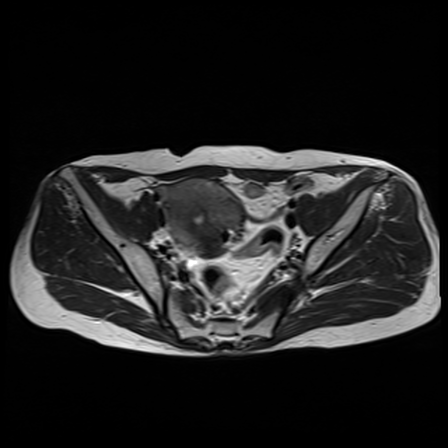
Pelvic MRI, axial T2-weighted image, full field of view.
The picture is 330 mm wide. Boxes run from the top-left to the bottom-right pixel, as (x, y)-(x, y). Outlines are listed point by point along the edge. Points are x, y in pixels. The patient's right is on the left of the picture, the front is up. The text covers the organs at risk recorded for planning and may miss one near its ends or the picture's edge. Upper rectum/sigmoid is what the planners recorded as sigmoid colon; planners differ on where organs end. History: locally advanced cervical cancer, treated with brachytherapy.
The slice passes about 5 cm cranial to the center of the femoral heads. This slice cuts the upper rectum/sigmoid in two places.
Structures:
- Upper rectum/sigmoid (part 1): box (202, 266)-(234, 296)
- Upper rectum/sigmoid (part 2): box (237, 225)-(285, 257)